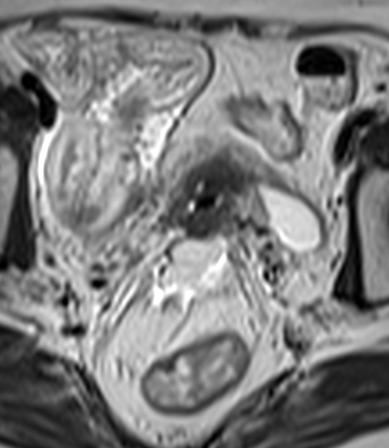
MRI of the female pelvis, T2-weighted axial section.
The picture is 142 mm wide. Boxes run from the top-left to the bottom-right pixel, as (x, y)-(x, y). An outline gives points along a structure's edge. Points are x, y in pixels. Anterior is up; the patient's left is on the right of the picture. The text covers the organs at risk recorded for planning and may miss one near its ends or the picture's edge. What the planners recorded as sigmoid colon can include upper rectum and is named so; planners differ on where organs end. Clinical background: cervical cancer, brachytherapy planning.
Organs at risk on this slice: the bladder and the rectum. The bladder is 2.4 x 2.6 cm in width and depth on this image. The rectum measures 3.8 x 2.9 cm (width x depth).
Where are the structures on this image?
The bladder lies at box (259, 180)-(322, 250).
The rectum lies at box (144, 334)-(247, 412).